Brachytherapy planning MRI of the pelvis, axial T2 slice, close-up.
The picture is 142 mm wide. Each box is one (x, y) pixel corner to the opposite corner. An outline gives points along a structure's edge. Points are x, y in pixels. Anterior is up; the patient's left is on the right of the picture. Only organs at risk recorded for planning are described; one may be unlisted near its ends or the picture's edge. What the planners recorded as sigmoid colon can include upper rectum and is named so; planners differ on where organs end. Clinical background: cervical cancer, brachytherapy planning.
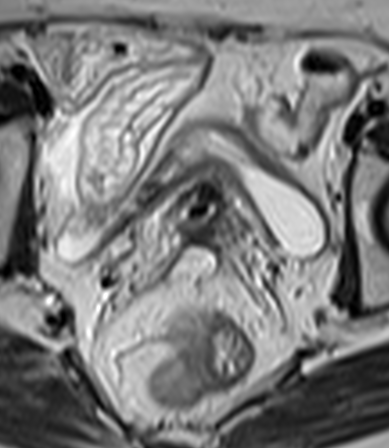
Organs at risk on this slice: the bladder and the rectum. The bladder is 9.8 x 5.1 cm in width and depth on this image.
[{"name": "bladder", "at": "outline 199,123 220,123 235,131 296,181 324,220 324,249 317,256 299,256 278,238 253,199 245,177 224,152 199,156 181,166 80,256 66,260 59,253 59,235 66,228 84,228 141,181 188,127"}, {"name": "rectum", "at": "outline 177,314 224,317 238,328 253,360 235,389 188,407 166,407 156,396 156,378 177,357 170,339 170,321"}]